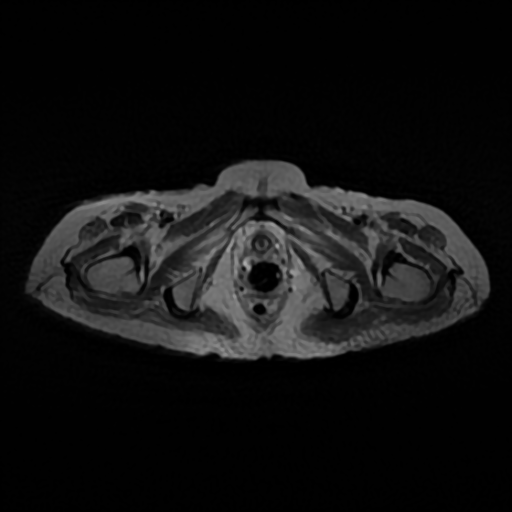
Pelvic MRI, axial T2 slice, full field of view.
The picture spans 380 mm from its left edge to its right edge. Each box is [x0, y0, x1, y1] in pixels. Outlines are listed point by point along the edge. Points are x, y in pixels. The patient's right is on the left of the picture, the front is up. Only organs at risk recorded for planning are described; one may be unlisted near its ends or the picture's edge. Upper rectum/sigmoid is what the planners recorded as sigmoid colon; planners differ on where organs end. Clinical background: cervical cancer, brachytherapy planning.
Level: about 3.5 cm caudal to the center of the femoral heads. Organs at risk on this slice: the rectum. The rectum measures 2.9 x 1.9 cm (width x depth).
Rectum: outline 247,294 250,295 251,297 265,295 279,295 281,296 282,300 275,311 269,317 260,318 255,316 246,305 244,301 244,297.